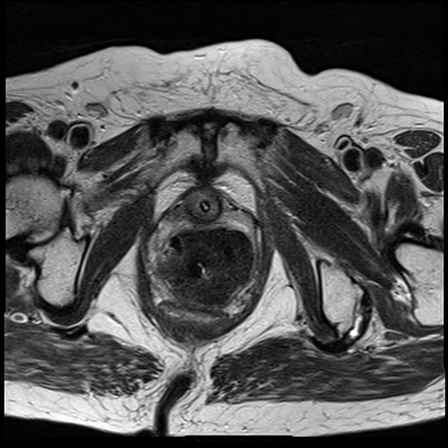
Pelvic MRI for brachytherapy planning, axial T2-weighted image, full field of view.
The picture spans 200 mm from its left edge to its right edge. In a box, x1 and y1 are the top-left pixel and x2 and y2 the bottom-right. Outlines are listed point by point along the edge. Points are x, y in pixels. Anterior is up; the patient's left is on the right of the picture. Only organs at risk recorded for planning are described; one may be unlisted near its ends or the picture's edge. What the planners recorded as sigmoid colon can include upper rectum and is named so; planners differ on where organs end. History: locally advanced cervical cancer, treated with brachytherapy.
Level: about 2.5 cm below the center of the femoral heads. The rectum measures 3.4 x 1.4 cm (width x depth).
[{"name": "rectum", "at": "box x1=158 y1=301 x2=233 y2=331"}]